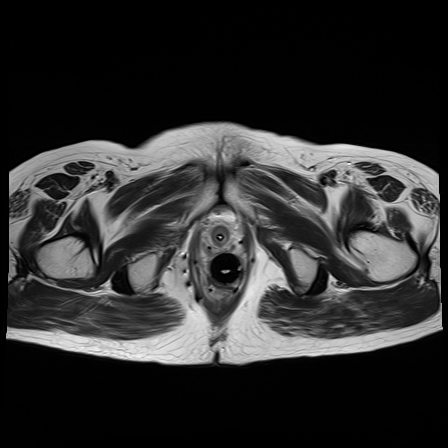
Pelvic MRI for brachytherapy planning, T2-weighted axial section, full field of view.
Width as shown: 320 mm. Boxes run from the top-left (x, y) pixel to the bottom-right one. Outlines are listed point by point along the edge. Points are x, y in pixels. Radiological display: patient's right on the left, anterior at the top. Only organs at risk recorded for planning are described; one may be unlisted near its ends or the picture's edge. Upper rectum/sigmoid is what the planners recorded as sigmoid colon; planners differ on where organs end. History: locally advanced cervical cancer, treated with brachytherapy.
The slice passes about 4.5 cm below the center of the femoral heads. Organs at risk on this slice: the bladder. The bladder is 2.1 x 1.5 cm in width and depth on this image.
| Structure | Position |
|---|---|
| bladder | box (207, 202) to (235, 222) |